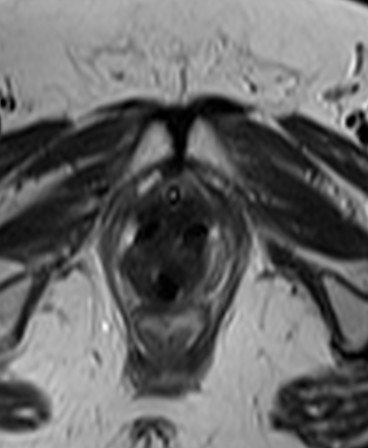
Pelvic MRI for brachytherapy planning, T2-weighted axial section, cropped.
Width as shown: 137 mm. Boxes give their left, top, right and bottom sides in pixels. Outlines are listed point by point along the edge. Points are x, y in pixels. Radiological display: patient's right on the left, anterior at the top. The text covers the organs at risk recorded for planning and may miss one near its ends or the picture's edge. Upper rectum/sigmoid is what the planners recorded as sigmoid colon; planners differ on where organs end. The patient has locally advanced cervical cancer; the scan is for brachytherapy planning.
The rectum is 26 x 18 mm in width and depth here.
The rectum is seen at box left=137, top=307, right=207, bottom=355.